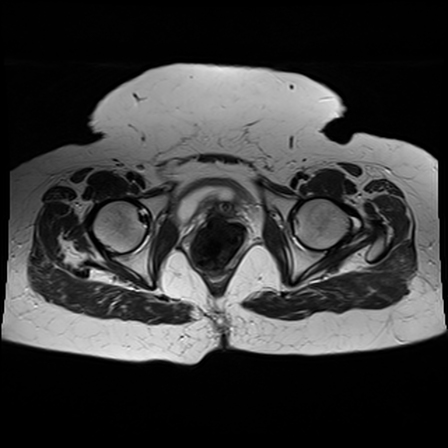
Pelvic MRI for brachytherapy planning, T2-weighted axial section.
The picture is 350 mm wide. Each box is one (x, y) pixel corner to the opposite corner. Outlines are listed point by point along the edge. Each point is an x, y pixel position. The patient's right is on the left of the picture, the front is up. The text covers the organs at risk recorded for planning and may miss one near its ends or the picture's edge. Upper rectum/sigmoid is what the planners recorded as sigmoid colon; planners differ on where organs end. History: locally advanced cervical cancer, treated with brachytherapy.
Level: near the widest part of the femoral heads. This slice includes the bladder and both femoral heads. The bladder measures 60 x 35 mm (width x depth).
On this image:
- Bladder: box (175, 178) to (251, 222)
- Right femoral head: box (92, 202) to (145, 251)
- Left femoral head: box (294, 200) to (349, 247)